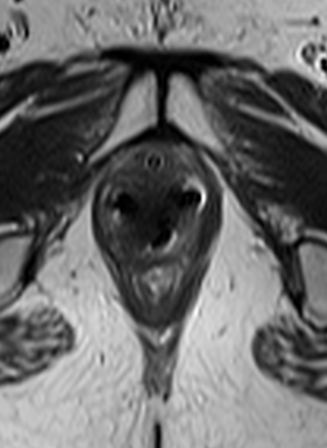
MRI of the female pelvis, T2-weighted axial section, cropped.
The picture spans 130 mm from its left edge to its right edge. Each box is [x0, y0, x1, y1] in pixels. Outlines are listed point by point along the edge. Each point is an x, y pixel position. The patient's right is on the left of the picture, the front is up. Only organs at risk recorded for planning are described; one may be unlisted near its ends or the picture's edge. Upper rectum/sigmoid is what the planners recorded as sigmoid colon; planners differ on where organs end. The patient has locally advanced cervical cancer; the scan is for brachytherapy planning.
This slice includes the rectum. The rectum is 2.5 x 2.2 cm in width and depth here.
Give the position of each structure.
The rectum lies at box [126, 258, 188, 314].